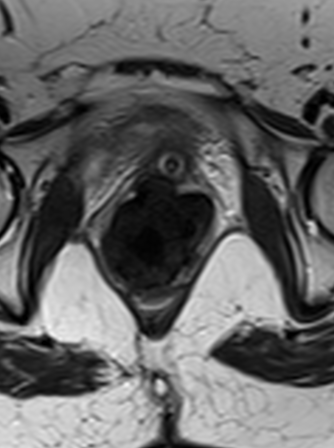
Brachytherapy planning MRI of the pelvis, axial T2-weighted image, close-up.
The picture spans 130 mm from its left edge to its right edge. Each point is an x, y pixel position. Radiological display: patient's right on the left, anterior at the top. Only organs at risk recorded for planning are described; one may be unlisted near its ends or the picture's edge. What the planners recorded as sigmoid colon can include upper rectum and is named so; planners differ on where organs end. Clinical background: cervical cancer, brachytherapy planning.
The urinary bladder measures 48 x 28 mm (width x depth).
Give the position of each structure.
The urinary bladder is seen at (170, 127).